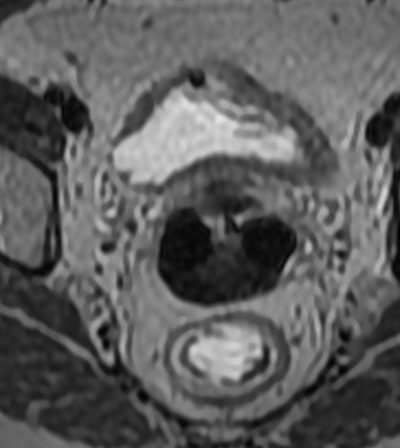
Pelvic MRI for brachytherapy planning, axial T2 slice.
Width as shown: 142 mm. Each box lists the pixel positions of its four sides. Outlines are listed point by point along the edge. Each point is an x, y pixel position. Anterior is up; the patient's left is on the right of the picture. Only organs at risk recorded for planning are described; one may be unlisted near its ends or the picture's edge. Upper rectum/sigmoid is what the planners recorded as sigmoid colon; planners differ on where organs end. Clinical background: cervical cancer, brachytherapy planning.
The urinary bladder is 82 x 47 mm in width and depth on this image. The rectum measures 44 x 32 mm (width x depth).
Positions:
- Urinary bladder: box left=110, top=59, right=340, bottom=190
- Rectum: box left=165, top=314, right=287, bottom=403